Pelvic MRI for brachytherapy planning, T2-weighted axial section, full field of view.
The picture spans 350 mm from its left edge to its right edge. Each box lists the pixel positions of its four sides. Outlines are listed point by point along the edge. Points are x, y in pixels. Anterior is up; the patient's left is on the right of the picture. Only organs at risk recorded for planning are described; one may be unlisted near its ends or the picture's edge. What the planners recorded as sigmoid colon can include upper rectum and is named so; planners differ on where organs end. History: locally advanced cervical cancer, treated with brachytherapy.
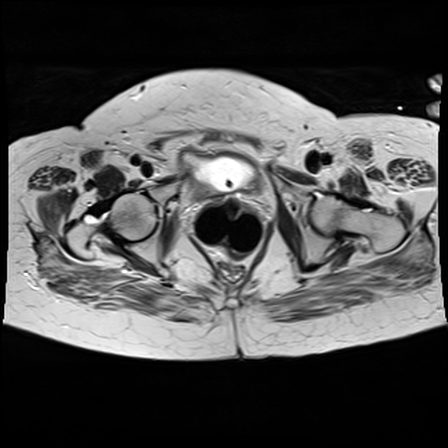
This image is taken about 1.5 cm below the center of the femoral heads. This slice includes the urinary bladder and the rectum. The rectum measures 22 x 16 mm (width x depth).
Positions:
- Urinary bladder: box left=176, top=148, right=261, bottom=198
- Rectum: box left=217, top=265, right=244, bottom=285